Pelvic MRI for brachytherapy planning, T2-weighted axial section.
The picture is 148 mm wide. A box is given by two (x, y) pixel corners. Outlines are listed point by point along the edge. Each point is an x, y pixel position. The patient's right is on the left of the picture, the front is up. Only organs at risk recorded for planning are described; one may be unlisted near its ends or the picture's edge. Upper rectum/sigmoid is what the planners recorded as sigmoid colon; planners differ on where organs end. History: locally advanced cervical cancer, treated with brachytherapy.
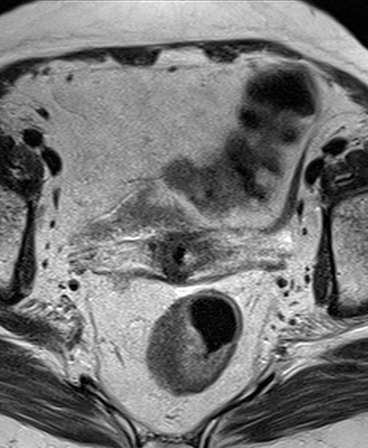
The bladder measures 4.6 x 2.1 cm (width x depth). The rectum is 4.2 x 4.4 cm in width and depth here.
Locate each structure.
The bladder is seen at outline (140, 190) (145, 192) (146, 195) (143, 204) (148, 207) (160, 210) (174, 209) (182, 210) (188, 220) (187, 226) (179, 227) (167, 221) (136, 221) (129, 224) (109, 227) (90, 240) (78, 238) (76, 235) (78, 230) (92, 218) (120, 206).
The rectum is seen at box (143, 288)-(246, 397).